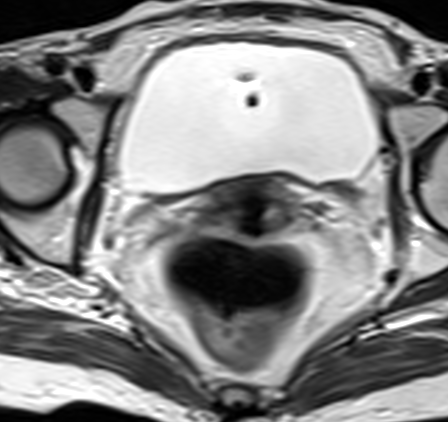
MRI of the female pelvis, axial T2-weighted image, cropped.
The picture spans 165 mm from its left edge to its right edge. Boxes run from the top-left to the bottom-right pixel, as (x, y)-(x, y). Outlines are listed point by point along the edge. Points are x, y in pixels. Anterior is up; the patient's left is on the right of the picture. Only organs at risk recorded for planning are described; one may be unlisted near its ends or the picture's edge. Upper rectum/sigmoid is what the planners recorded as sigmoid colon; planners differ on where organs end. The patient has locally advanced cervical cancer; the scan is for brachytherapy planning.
This slice includes the urinary bladder and the rectum. The urinary bladder is 99 x 60 mm in width and depth on this image. The rectum measures 55 x 49 mm (width x depth).
Urinary bladder: outline (194, 37) (280, 37) (342, 51) (373, 93) (378, 155) (345, 185) (236, 177) (183, 197) (124, 197) (113, 183) (113, 152) (127, 96) (160, 51).
Rectum: outline (205, 238) (230, 238) (250, 250) (303, 247) (311, 258) (308, 303) (250, 370) (227, 367) (169, 300) (169, 261) (191, 241).